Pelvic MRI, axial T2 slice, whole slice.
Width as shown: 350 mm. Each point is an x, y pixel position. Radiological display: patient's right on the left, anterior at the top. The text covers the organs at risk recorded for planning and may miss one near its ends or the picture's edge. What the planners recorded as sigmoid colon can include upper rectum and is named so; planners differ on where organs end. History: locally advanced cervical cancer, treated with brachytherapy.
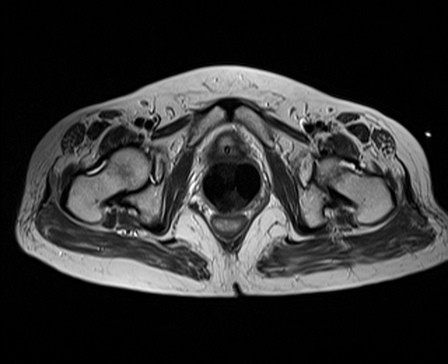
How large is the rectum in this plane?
The rectum is 27 x 19 mm in width and depth here.
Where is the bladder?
(227, 144).
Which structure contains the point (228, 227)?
Rectum.
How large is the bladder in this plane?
The bladder is 26 x 21 mm in width and depth on this image.
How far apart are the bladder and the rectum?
The bladder and the rectum lie 45 mm apart at their closest.